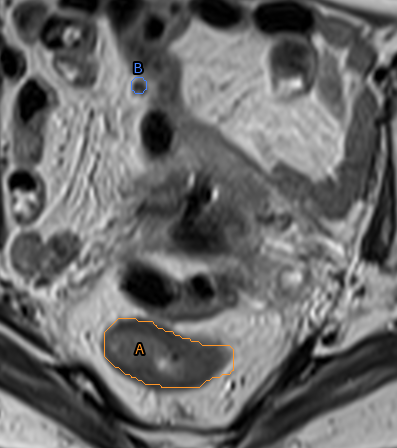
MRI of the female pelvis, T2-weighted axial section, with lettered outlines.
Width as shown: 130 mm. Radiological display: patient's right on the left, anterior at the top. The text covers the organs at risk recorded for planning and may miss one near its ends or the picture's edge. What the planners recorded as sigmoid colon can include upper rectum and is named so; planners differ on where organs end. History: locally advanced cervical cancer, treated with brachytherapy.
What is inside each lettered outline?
A: rectum
B: urinary bladder
The rectum measures 4.3 x 2.3 cm (width x depth).